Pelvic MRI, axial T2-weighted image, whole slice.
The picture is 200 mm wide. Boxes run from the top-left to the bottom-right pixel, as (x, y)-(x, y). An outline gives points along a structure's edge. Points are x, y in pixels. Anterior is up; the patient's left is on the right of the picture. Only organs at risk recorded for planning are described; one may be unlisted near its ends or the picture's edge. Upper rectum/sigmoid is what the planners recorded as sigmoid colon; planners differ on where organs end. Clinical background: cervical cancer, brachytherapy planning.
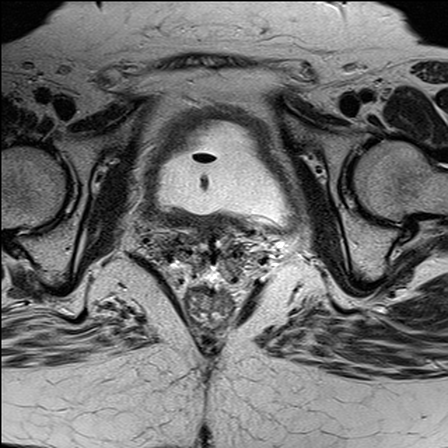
This image is taken about 1 cm below the center of the femoral heads. The bladder is 71 x 57 mm in width and depth on this image. The rectum is 22 x 22 mm in width and depth here.
[{"name": "bladder", "at": "outline (217, 105) (237, 107) (269, 126) (297, 210) (294, 221) (284, 228) (249, 231) (207, 219) (160, 224) (142, 213) (144, 179) (164, 137) (186, 112)"}, {"name": "rectum", "at": "outline (203, 283) (214, 290) (227, 291) (233, 298) (233, 314) (228, 322) (216, 332) (205, 332) (193, 326) (184, 310) (184, 301) (189, 289)"}]